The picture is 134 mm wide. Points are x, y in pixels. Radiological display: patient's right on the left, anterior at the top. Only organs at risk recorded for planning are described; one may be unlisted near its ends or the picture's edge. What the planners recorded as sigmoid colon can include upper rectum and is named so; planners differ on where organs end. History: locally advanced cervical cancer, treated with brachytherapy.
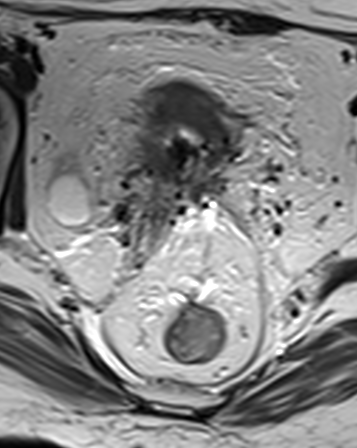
Pelvic MRI, axial T2 slice.
The urinary bladder measures 16 x 27 mm (width x depth). The rectum is 22 x 24 mm in width and depth here. A gap of 50 mm separates the urinary bladder from the rectum on this image.
The urinary bladder lies at (69, 204).
Rectum: (196, 337).